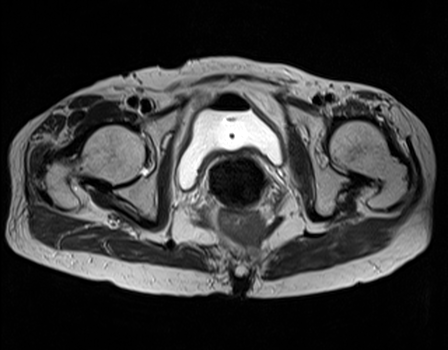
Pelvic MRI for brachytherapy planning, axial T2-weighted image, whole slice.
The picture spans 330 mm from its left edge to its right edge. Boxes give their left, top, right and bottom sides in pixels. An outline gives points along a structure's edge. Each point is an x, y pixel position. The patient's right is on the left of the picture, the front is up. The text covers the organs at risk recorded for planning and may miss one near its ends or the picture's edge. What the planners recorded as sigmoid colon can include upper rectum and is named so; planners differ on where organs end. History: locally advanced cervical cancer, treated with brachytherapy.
The slice passes about 1 cm caudal to the center of the femoral heads. The rectum is 3.4 x 2.8 cm in width and depth here. A gap of 25 mm separates the bladder from the rectum on this image.
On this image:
- Bladder: box left=176, top=91, right=285, bottom=189
- Rectum: box left=218, top=207, right=264, bottom=244